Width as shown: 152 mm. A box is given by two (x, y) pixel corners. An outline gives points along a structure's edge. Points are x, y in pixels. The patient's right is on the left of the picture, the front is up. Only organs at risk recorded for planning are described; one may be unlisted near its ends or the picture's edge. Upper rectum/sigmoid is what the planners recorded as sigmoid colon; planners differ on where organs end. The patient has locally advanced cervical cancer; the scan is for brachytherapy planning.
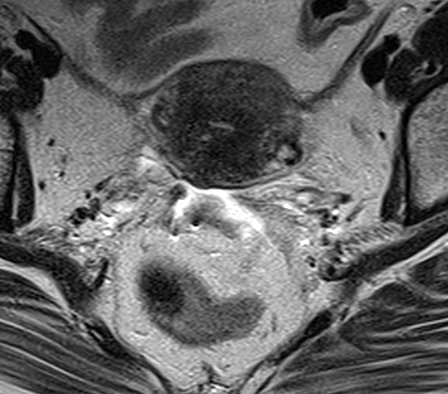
MRI of the female pelvis, axial T2-weighted image, magnified view.
The upper rectum/sigmoid colon is seen across the midline.
The upper rectum/sigmoid colon is seen at box (138, 261)-(262, 341).